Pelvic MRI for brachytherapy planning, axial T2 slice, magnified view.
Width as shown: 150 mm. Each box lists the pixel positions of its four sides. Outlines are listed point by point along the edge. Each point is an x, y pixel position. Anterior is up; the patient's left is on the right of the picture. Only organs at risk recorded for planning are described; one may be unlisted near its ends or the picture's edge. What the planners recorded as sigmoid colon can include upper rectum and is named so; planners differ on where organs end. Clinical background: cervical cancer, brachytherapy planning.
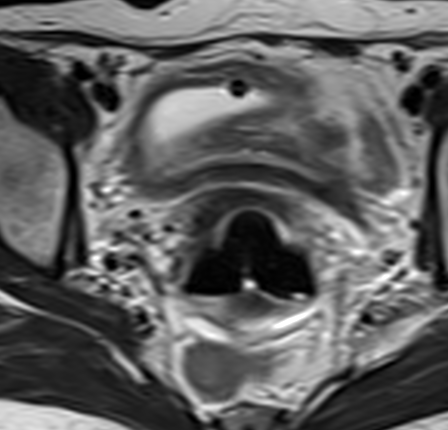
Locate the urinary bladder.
Box left=130, top=65, right=354, bottom=212.
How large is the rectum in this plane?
The rectum is 44 x 20 mm in width and depth here.
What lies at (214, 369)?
Rectum.
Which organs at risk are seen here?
Organs at risk on this image: the urinary bladder and the rectum.
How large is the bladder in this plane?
The urinary bladder measures 75 x 49 mm (width x depth).